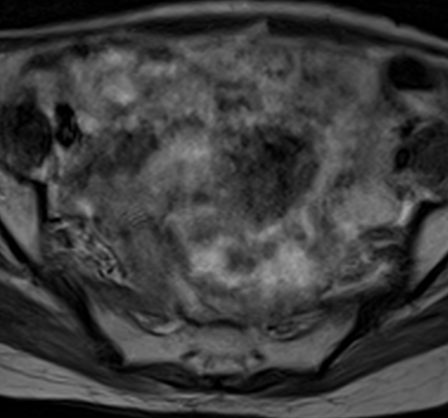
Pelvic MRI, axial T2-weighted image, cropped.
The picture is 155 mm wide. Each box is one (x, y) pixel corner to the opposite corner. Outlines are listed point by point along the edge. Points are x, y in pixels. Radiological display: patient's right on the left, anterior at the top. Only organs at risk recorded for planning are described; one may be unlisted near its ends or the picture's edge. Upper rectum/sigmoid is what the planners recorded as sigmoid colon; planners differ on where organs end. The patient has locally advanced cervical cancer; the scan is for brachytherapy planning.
Organs at risk on this slice: the upper rectum/sigmoid. The upper rectum/sigmoid lies to the patient's right of the midline.
Structures:
- Upper rectum/sigmoid: box (121, 211) to (176, 311)